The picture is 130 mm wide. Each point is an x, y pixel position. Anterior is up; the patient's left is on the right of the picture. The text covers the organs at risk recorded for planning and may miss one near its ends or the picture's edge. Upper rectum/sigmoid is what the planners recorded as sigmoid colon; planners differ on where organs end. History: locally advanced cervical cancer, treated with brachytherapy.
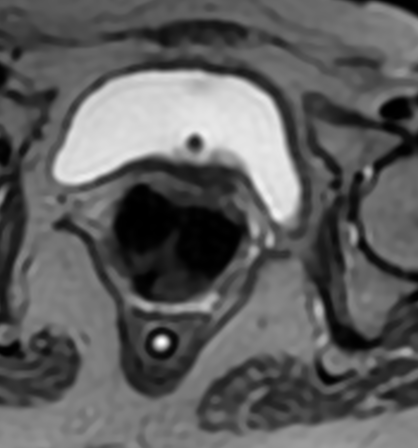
Brachytherapy planning MRI of the pelvis, T2-weighted axial section.
The rectum measures 2.4 x 1.7 cm (width x depth). The urinary bladder and the rectum lie 35 mm apart at their closest.
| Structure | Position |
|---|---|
| urinary bladder | (173, 115) |
| rectum | (163, 338) |